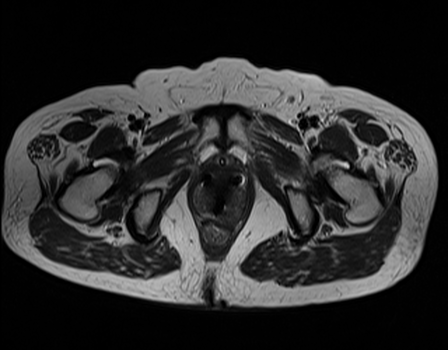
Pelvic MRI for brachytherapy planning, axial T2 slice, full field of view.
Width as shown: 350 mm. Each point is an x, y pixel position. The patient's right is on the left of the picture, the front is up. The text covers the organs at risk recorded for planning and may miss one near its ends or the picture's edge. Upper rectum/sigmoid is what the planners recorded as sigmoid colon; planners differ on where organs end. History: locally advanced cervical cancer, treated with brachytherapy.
Level: about 1.5 cm caudal to the center of the femoral heads. This slice includes the rectum. The rectum measures 2.3 x 2.0 cm (width x depth).
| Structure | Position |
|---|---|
| rectum | (212, 235) |